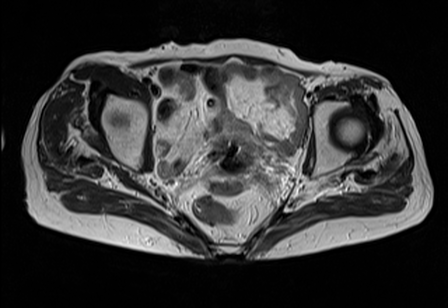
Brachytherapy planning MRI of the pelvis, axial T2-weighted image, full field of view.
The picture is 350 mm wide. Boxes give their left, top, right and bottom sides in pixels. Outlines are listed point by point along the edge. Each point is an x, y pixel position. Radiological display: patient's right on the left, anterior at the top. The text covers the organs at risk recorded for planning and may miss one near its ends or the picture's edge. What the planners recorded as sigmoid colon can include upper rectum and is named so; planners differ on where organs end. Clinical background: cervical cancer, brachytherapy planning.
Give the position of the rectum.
Outline (199, 196) (209, 196) (221, 205) (233, 216) (233, 223) (230, 226) (210, 224) (200, 220) (192, 212) (192, 203).
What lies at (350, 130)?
Left femoral head.
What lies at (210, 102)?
Bladder.
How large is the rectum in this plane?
The rectum is 3.3 x 2.4 cm in width and depth here.
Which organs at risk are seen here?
Organs at risk on this image: the bladder, the rectum and the left femoral head.
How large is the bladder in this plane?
The bladder is 10 x 10 mm in width and depth on this image.